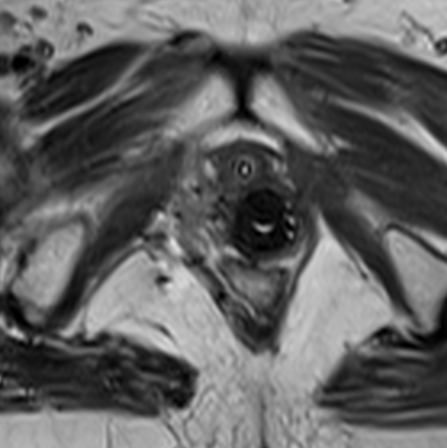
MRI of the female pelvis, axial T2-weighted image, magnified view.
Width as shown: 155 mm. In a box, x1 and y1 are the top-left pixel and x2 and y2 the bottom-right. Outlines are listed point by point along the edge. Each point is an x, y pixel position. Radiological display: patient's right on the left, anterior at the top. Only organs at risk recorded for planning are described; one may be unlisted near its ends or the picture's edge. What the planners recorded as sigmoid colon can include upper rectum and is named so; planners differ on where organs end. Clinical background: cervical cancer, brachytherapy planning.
The rectum measures 2.3 x 1.9 cm (width x depth).
Rectum: box x1=219 y1=254 x2=285 y2=308.